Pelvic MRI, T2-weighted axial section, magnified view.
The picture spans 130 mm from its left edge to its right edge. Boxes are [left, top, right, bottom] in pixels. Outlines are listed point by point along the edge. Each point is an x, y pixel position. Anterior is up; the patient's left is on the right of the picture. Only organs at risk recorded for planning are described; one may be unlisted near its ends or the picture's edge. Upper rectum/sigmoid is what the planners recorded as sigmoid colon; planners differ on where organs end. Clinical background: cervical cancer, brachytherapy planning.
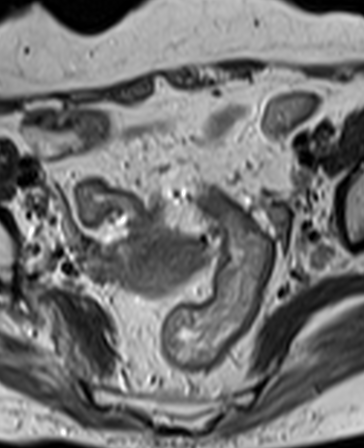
This slice includes the upper rectum/sigmoid colon.
The upper rectum/sigmoid colon lies at outline 209,186 224,189 267,232 273,267 238,342 215,363 186,368 163,351 163,328 180,305 212,293 224,259 218,230 198,201.